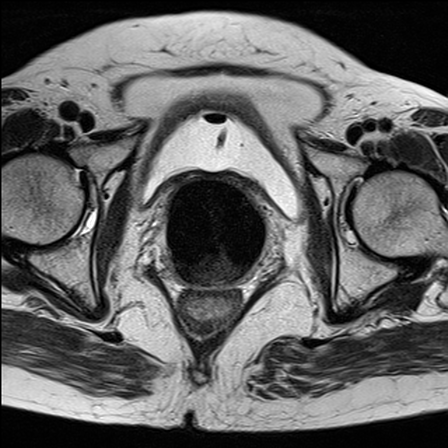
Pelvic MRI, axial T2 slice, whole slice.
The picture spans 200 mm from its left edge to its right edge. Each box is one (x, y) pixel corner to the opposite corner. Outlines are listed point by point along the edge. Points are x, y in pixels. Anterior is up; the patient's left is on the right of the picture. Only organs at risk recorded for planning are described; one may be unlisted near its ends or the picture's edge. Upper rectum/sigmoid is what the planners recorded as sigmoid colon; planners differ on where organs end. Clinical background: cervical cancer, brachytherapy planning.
The slice passes about 1 cm caudal to the center of the femoral heads. The rectum is 29 x 21 mm in width and depth here. The bladder and the rectum lie 38 mm apart at their closest.
Bladder: box (137, 90) to (303, 220).
Rectum: box (178, 288) to (243, 335).